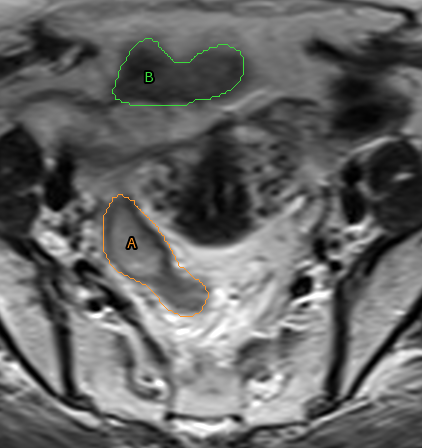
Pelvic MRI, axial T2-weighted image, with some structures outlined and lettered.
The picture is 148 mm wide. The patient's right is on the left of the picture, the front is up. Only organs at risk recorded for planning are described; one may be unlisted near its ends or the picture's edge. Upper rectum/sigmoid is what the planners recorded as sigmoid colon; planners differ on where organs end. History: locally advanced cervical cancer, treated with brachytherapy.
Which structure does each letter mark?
A: upper rectum/sigmoid
B: urinary bladder
The upper rectum/sigmoid lies to the patient's right of the midline.